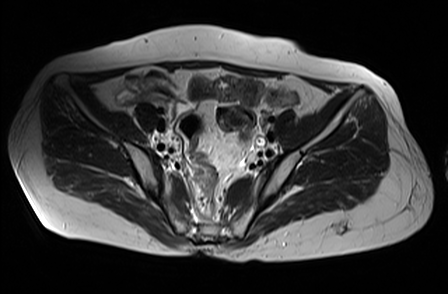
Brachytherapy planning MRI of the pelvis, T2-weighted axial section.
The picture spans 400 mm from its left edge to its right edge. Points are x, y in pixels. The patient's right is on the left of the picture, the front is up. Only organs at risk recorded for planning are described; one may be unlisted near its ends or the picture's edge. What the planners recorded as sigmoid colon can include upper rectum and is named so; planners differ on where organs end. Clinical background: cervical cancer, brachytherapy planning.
This image is taken about 6.5 cm cranial to the center of the femoral heads. Organs at risk on this slice: the upper rectum/sigmoid colon. The upper rectum/sigmoid colon lies to the patient's right of the midline.
On this image:
- Upper rectum/sigmoid colon: (200, 174)